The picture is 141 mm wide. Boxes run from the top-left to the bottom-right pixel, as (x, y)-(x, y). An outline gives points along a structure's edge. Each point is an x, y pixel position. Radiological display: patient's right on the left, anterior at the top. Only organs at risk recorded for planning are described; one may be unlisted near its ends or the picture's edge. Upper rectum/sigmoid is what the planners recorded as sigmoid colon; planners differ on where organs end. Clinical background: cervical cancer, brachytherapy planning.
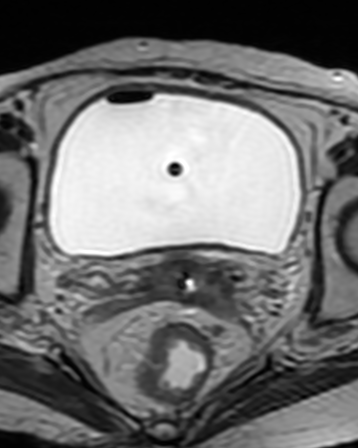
Pelvic MRI, axial T2-weighted image.
Organs at risk on this image: the urinary bladder and the rectum. The urinary bladder is 10.0 x 6.8 cm in width and depth on this image. The rectum is 3.0 x 3.2 cm in width and depth here.
[{"name": "urinary bladder", "at": "box (48, 83)-(302, 255)"}, {"name": "rectum", "at": "box (137, 322)-(212, 403)"}]